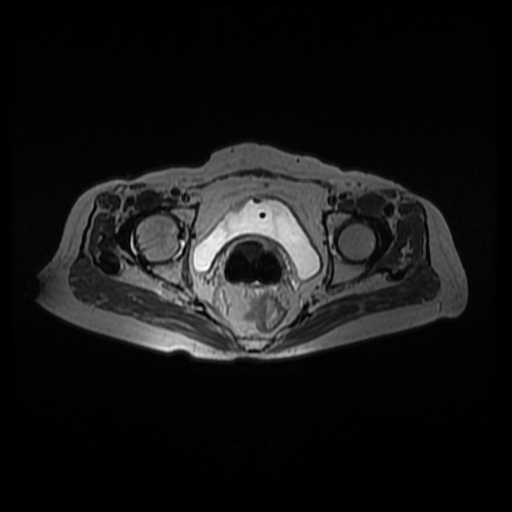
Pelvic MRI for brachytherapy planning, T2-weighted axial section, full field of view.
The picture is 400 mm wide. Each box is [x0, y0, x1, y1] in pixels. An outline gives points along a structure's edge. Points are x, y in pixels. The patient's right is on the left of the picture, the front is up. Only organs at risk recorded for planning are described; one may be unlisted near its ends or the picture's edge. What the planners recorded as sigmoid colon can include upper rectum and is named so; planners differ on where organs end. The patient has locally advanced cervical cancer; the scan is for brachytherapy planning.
Level: about 1 cm above the center of the femoral heads. This slice includes the urinary bladder, the rectum and both femoral heads. The urinary bladder and the rectum lie 22 mm apart at their closest.
On this image:
- Urinary bladder: outline 261,194 277,197 295,211 323,258 321,272 311,279 301,280 288,251 279,242 263,235 238,236 225,246 207,271 195,271 193,248 198,239 233,203
- Rectum: outline 268,293 273,297 279,298 281,306 285,311 285,315 275,328 269,331 264,331 257,329 251,320 246,319 245,314 253,306 256,300 262,299
- Right femoral head: outline 154,215 171,217 179,226 176,249 168,259 163,261 144,258 139,250 136,238 136,229 139,223 145,218
- Left femoral head: outline 354,224 362,225 373,233 371,250 365,258 360,260 353,260 345,256 340,248 342,233